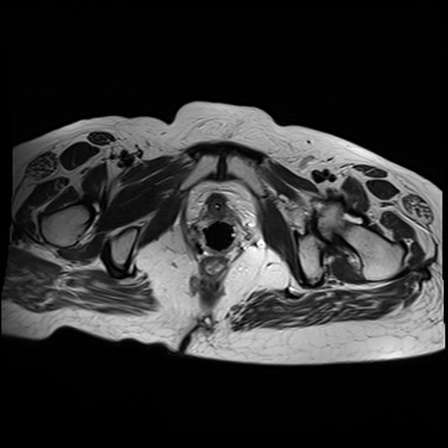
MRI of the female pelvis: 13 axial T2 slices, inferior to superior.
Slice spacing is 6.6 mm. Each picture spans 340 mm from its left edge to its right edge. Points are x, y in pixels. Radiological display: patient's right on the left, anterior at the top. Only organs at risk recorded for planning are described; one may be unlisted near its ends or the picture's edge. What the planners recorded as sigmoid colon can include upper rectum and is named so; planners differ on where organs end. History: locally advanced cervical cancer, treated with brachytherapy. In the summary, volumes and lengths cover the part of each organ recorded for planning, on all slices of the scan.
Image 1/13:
This image is taken about 3.5 cm below the center of the femoral heads. Points: rectum (210, 266).
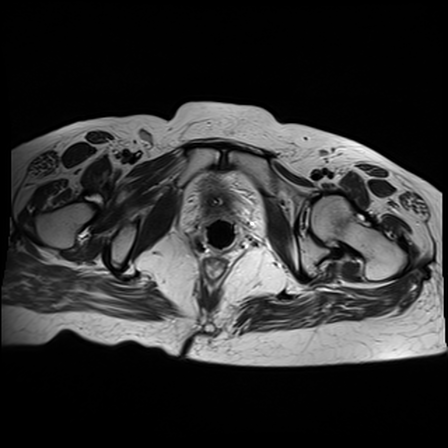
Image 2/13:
Level: about 2.5 cm below the center of the femoral heads. Points: rectum (213, 268).
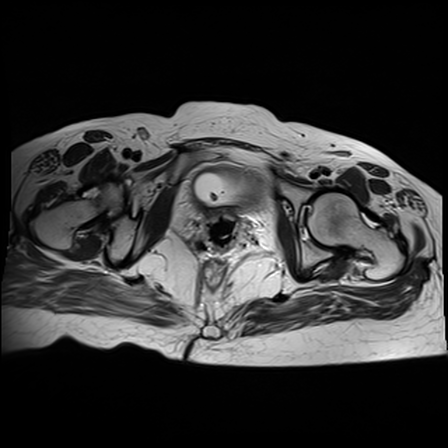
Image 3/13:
Level: about 2 cm below the center of the femoral heads. Points: bladder (214, 186), rectum (213, 272).
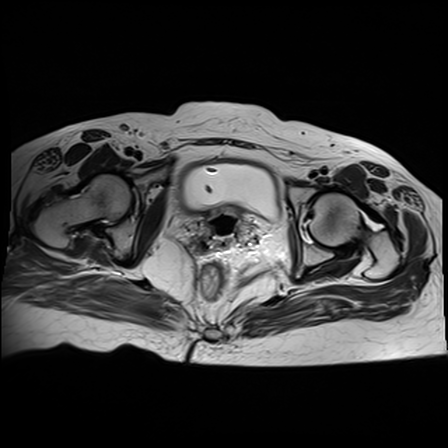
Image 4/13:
Level: about 1.5 cm below the center of the femoral heads. Points: bladder (245, 184), rectum (212, 273), left femoral head (336, 217).
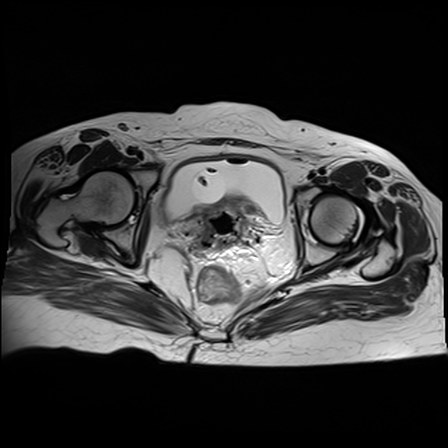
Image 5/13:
Level: about 0.5 cm below the center of the femoral heads. Points: bladder (196, 184), rectum (214, 284), left femoral head (335, 217).
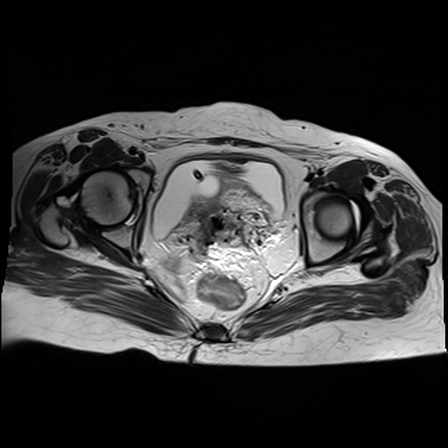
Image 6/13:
Level: near the widest part of the femoral heads. Points: bladder (202, 177), rectum (226, 293), right femoral head (105, 198), left femoral head (335, 219). The bladder is 103 x 67 mm in width and depth on this image.
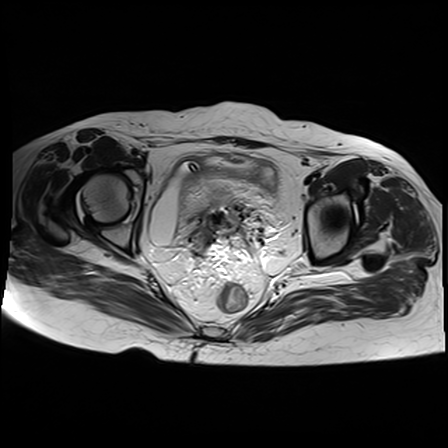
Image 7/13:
This image is taken about 0.5 cm cranial to the center of the femoral heads. Points: bladder (161, 226), rectum (233, 298), right femoral head (107, 195). The rectum measures 23 x 22 mm (width x depth).
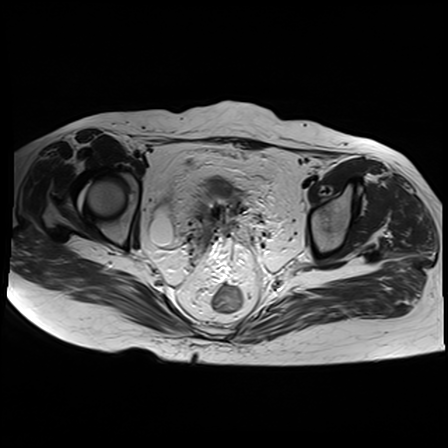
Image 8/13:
Level: about 1.5 cm above the center of the femoral heads. Points: bladder (161, 228), rectum (228, 298), right femoral head (105, 198).
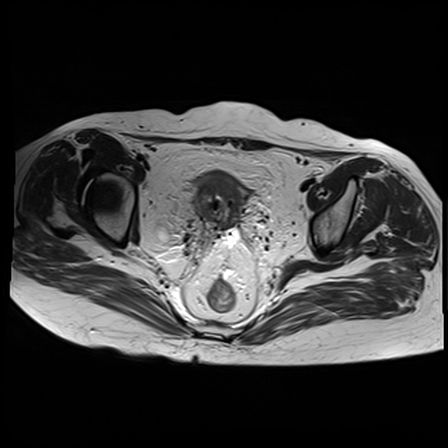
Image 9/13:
The slice passes about 2 cm cranial to the center of the femoral heads. Points: bladder (163, 234), rectum (221, 298).
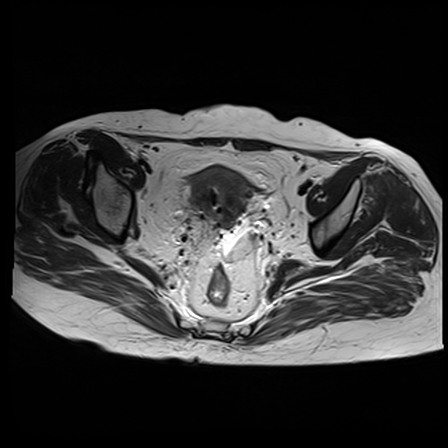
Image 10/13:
Level: about 2.5 cm cranial to the center of the femoral heads. Points: rectum (219, 287).
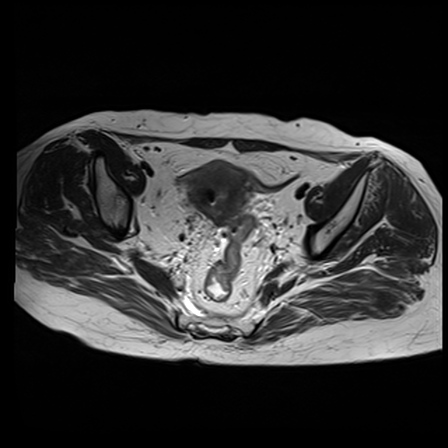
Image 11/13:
Level: about 3.5 cm above the center of the femoral heads. Points: upper rectum/sigmoid (217, 286). The upper rectum/sigmoid is seen across the midline.
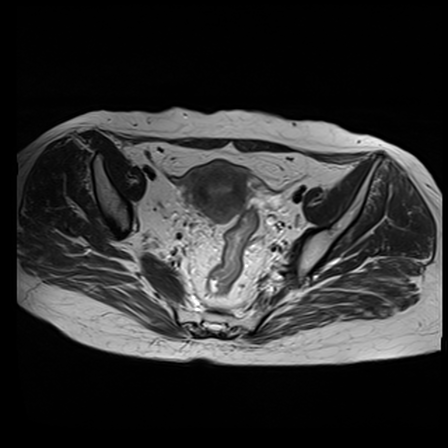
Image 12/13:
The slice passes about 4 cm above the center of the femoral heads. Points: upper rectum/sigmoid (220, 279). The upper rectum/sigmoid is seen across the midline.
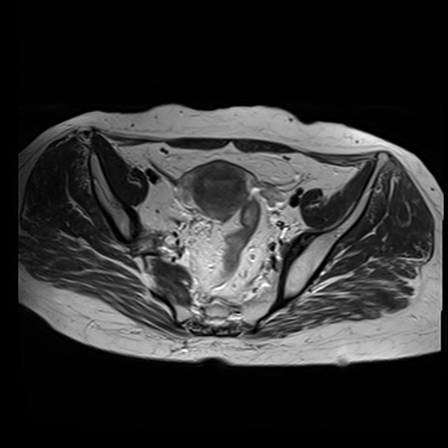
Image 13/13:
This image is taken about 4.5 cm cranial to the center of the femoral heads. Points: upper rectum/sigmoid (251, 214). The upper rectum/sigmoid is seen to the patient's left of the midline.
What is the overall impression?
The bladder takes up about 98 mL and is 4.6 cm tall as recorded. Rectum, recorded part: about 29 mL over 6.6 cm. Upper rectum/sigmoid, recorded part: about 19 mL over 2.0 cm in height. The rectum is deepest on image 10 (32 mm front to back). The femoral heads are widest near image 6.